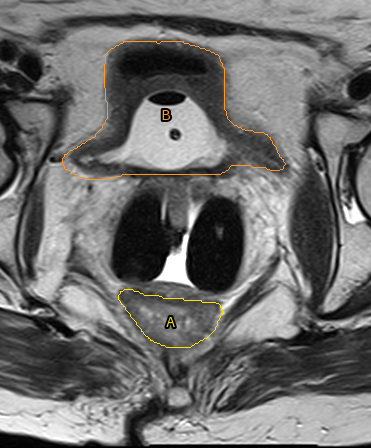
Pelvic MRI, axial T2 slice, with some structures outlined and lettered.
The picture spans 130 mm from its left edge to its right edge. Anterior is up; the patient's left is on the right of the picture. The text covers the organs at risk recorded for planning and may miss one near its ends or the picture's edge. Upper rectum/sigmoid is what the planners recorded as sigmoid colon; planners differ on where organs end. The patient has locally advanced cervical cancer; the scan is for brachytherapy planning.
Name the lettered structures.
A: rectum
B: urinary bladder